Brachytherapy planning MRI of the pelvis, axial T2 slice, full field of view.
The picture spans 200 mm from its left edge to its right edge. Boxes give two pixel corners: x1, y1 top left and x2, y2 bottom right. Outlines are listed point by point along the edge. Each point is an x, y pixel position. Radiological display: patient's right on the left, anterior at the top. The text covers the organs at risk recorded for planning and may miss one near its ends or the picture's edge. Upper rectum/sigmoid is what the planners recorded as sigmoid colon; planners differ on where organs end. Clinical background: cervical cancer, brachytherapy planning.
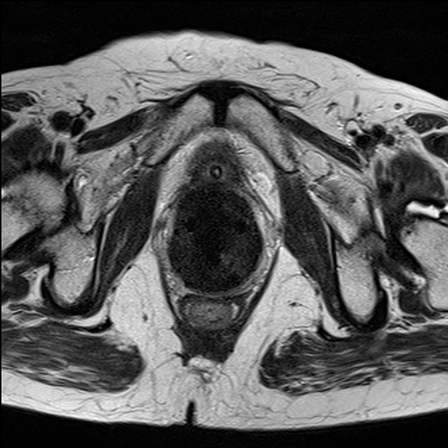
Level: about 2.5 cm caudal to the center of the femoral heads. Organs at risk on this slice: the rectum. The rectum measures 30 x 16 mm (width x depth).
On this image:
- Rectum: box x1=179 y1=294 x2=245 y2=329